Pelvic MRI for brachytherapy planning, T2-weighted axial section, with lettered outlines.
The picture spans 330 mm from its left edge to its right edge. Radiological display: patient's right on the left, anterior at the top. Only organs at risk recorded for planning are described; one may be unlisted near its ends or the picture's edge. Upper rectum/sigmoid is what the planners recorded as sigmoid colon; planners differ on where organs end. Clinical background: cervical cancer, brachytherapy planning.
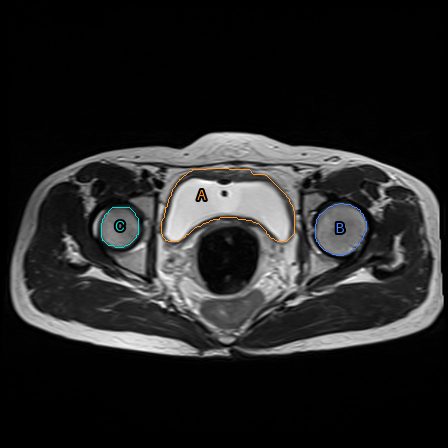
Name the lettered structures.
A: bladder
B: left femoral head
C: right femoral head
This image is taken about 1 cm cranial to the center of the femoral heads.